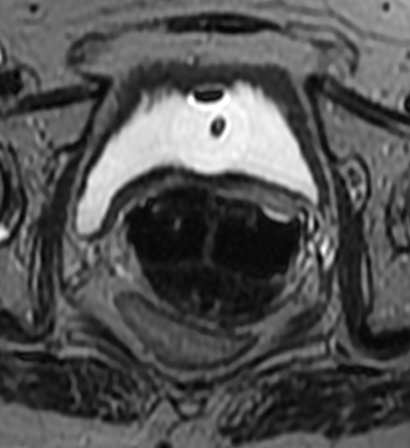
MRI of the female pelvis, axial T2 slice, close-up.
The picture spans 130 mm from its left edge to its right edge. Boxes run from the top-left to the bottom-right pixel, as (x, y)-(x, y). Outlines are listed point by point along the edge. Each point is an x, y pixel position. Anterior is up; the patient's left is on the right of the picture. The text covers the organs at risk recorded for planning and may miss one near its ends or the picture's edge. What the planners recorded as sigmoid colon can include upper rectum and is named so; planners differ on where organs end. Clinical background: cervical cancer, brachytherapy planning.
Organs at risk on this slice: the bladder and the rectum. The rectum measures 43 x 26 mm (width x depth). A gap of 20 mm separates the bladder from the rectum on this image.
The bladder occupies box (77, 63)-(327, 236).
The rectum lies at outline (123, 291) (135, 293) (145, 306) (174, 322) (216, 334) (241, 334) (247, 338) (249, 350) (241, 360) (216, 370) (172, 366) (156, 358) (129, 328) (115, 304) (117, 295).